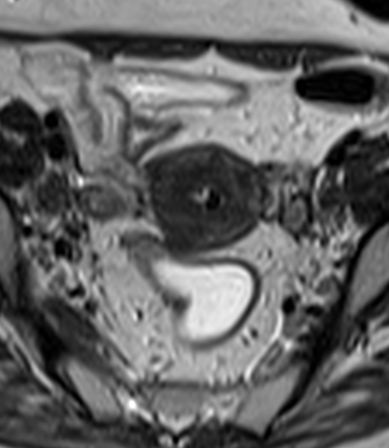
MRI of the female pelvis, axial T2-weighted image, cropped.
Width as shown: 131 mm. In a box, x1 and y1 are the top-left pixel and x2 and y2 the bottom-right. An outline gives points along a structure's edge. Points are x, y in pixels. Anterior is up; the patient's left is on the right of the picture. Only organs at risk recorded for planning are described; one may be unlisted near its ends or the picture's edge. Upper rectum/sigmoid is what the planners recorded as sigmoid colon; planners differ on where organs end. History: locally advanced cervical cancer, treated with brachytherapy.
The upper rectum/sigmoid colon lies across the midline.
On this image:
- Upper rectum/sigmoid colon: outline 135,235 152,238 166,256 187,266 249,266 256,273 256,304 225,338 183,342 173,331 173,307 156,293 135,259